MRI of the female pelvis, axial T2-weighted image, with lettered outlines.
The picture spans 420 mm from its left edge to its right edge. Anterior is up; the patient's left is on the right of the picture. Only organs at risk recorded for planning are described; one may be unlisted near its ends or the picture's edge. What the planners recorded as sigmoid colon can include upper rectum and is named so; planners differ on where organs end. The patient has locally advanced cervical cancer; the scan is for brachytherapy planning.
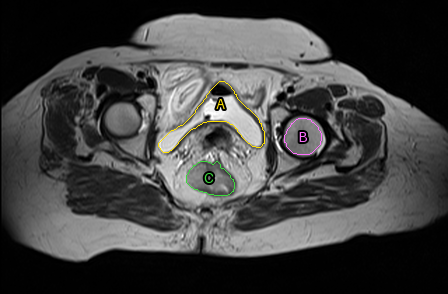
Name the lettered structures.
A: urinary bladder
B: left femoral head
C: rectum
The slice passes about 1 cm above the center of the femoral heads. The urinary bladder measures 100 x 67 mm (width x depth). The urinary bladder and the rectum lie 25 mm apart at their closest.